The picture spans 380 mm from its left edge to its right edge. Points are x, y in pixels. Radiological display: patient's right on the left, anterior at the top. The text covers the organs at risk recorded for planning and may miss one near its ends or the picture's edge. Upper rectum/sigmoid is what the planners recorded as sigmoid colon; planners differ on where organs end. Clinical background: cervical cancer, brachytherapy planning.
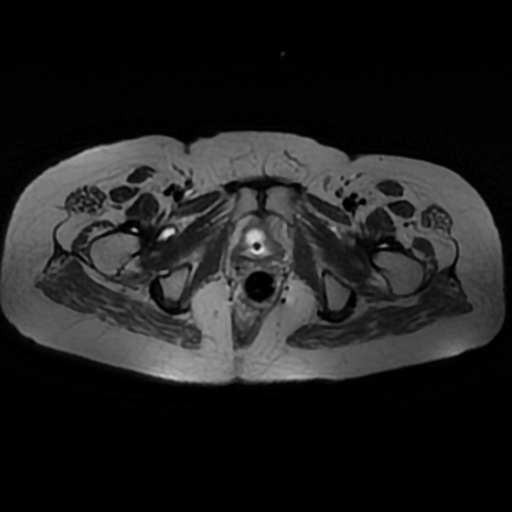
Brachytherapy planning MRI of the pelvis, T2-weighted axial section.
The slice passes about 2 cm below the center of the femoral heads. The bladder is 4.0 x 3.2 cm in width and depth on this image. The rectum measures 2.0 x 2.5 cm (width x depth).
[{"name": "bladder", "at": "(256, 245)"}, {"name": "rectum", "at": "(246, 316)"}]